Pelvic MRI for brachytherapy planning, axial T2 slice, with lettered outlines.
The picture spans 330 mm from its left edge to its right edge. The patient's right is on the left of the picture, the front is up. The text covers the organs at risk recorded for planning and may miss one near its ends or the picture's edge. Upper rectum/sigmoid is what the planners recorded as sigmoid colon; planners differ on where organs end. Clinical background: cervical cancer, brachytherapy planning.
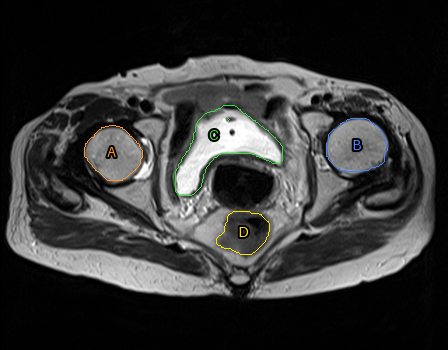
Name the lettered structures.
A: right femoral head
B: left femoral head
C: urinary bladder
D: rectum
Level: near the widest part of the femoral heads. The urinary bladder and the rectum lie 29 mm apart at their closest. On this section the femoral heads are 44 mm (right) and 47 mm (left) across.